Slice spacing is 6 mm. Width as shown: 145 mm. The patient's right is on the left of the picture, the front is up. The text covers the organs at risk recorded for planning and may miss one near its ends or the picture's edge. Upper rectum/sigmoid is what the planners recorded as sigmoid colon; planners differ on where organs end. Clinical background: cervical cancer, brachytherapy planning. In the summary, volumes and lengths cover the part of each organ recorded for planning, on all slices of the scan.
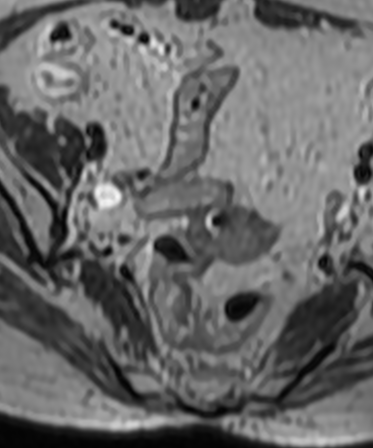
Pelvic MRI for brachytherapy planning: 14 axial T2-weighted images, ordered from superior to inferior.
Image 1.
Organs at risk on this image: the upper rectum/sigmoid. The upper rectum/sigmoid lies across the midline.
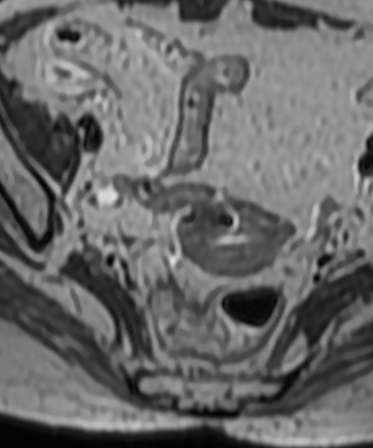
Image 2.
Organs at risk on this slice: the upper rectum/sigmoid. The upper rectum/sigmoid is seen across the midline.
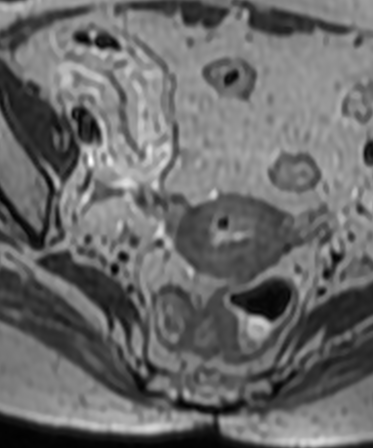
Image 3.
This slice includes the upper rectum/sigmoid. The upper rectum/sigmoid is seen across the midline.
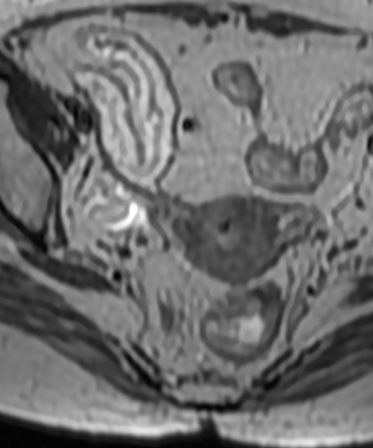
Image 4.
Organs at risk on this image: the bladder and the rectum.
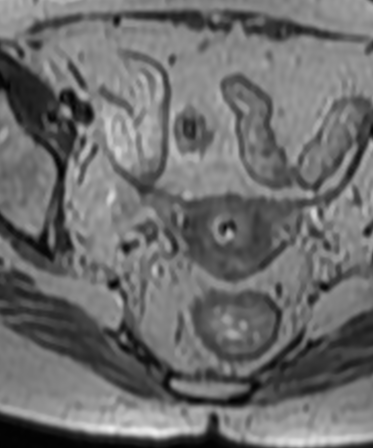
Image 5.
Organs at risk on this slice: the bladder and the rectum.
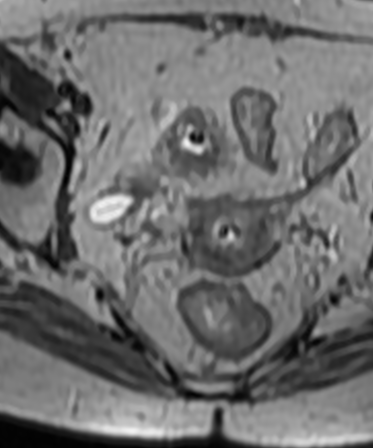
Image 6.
Organs at risk on this image: the bladder and the rectum. The bladder measures 5.2 x 4.6 cm (width x depth). The rectum is 3.7 x 3.0 cm in width and depth here.
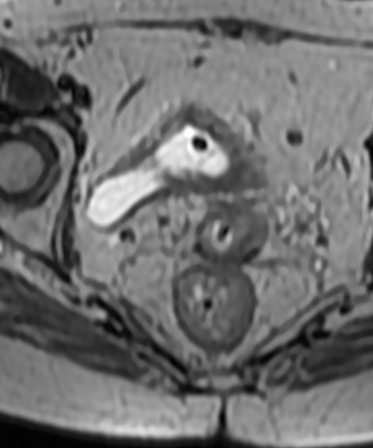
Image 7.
This slice includes the bladder and the rectum.
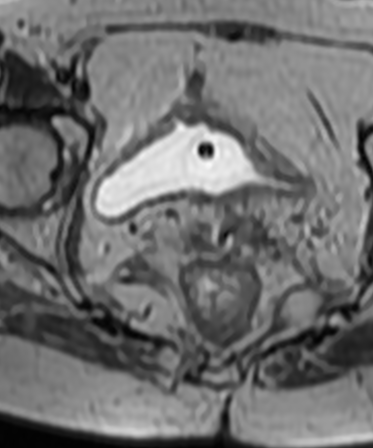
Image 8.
Organs at risk on this image: the bladder and the rectum. The rectum is 3.2 x 3.3 cm in width and depth here. A gap of 24 mm separates the bladder from the rectum on this image.
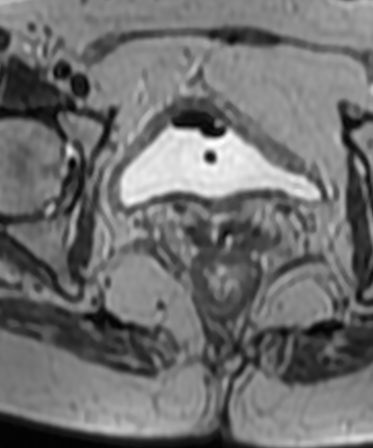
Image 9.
Organs at risk on this slice: the bladder and the rectum. The bladder measures 8.4 x 4.6 cm (width x depth). The rectum is 2.6 x 2.4 cm in width and depth here. The bladder and the rectum lie 21 mm apart at their closest.
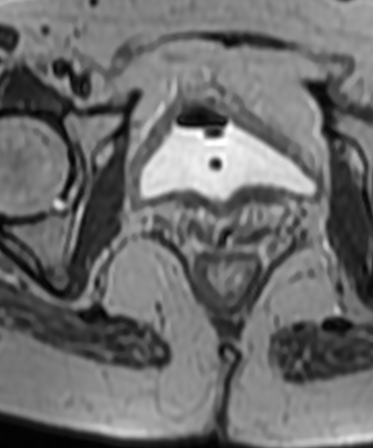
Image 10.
Organs at risk on this image: the bladder and the rectum. The bladder measures 7.3 x 5.4 cm (width x depth). A gap of 19 mm separates the bladder from the rectum on this image.
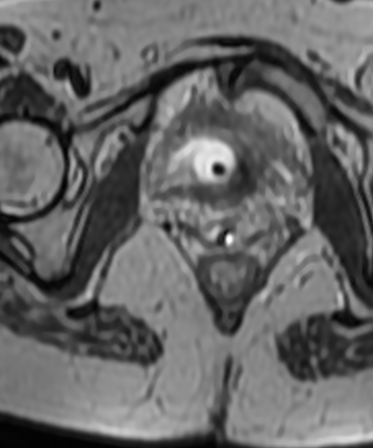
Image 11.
Organs at risk on this slice: the bladder and the rectum. The bladder is 5.8 x 3.8 cm in width and depth on this image. The rectum is 2.2 x 1.6 cm in width and depth here. A gap of 22 mm separates the bladder from the rectum on this image.
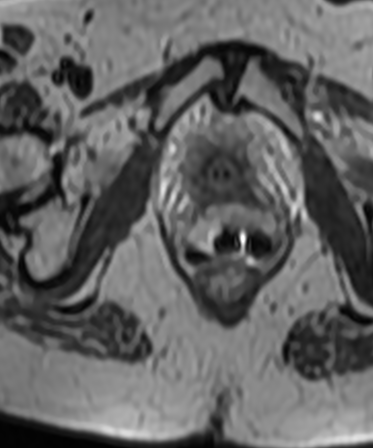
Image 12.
This slice includes the rectum. The rectum measures 2.2 x 1.5 cm (width x depth).
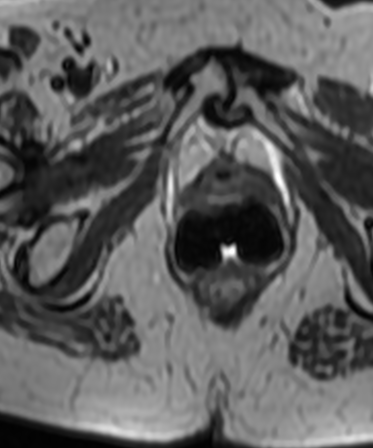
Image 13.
Organs at risk on this slice: the rectum. The rectum is 1.9 x 1.5 cm in width and depth here.
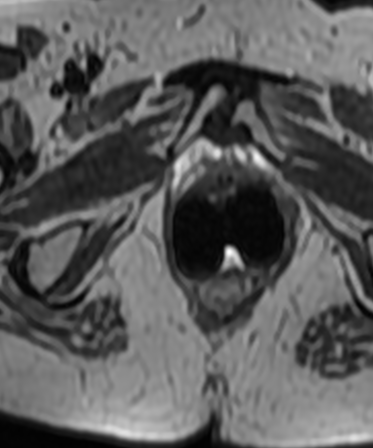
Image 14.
Organs at risk on this slice: the rectum. The rectum is 2.6 x 1.5 cm in width and depth here.
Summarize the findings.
- The bladder takes up about 69 mL and is 4.5 cm tall as recorded.
- Rectum, recorded part: about 33 mL over 6.3 cm.
- Upper rectum/sigmoid, recorded part: about 21 mL over 1.8 cm in height.
- The rectum is deepest on image 7 (35 mm front to back).